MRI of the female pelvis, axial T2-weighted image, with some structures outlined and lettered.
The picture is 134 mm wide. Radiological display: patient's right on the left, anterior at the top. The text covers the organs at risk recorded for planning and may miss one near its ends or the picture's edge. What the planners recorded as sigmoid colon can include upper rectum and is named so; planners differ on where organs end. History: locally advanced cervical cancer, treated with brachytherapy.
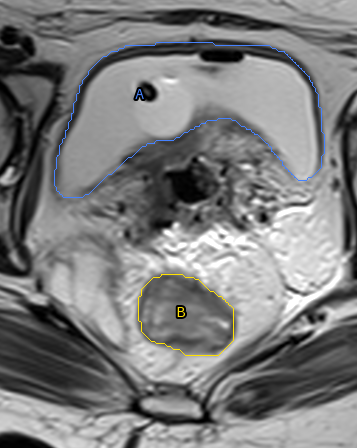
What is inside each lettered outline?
A: urinary bladder
B: rectum
The urinary bladder and the rectum lie 40 mm apart at their closest.